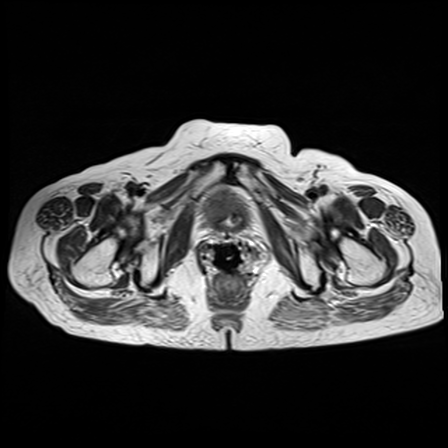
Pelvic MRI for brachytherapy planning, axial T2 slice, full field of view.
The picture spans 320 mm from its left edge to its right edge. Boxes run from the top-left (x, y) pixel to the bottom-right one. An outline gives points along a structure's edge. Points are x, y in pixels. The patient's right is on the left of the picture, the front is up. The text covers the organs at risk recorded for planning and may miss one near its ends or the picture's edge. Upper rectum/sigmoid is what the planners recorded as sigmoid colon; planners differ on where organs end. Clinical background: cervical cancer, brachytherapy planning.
This image is taken about 2 cm below the center of the femoral heads.
Bladder: box (203, 190) to (247, 233).
The rectum is seen at box (214, 276) to (240, 300).